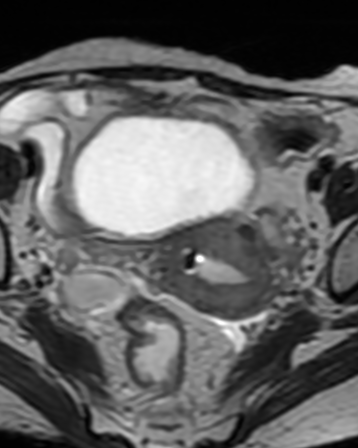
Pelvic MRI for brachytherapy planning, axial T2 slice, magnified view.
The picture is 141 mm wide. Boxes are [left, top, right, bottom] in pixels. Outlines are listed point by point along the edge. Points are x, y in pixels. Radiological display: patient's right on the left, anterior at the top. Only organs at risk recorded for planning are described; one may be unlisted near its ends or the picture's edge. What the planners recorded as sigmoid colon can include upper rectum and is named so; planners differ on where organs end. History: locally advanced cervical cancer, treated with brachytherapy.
Organs at risk on this slice: the bladder and the upper rectum/sigmoid. The upper rectum/sigmoid is seen to the patient's right of the midline.
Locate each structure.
The bladder is seen at outline 129,109 160,109 230,125 255,161 247,204 153,236 105,234 89,226 70,198 70,168 93,132 110,115.
The upper rectum/sigmoid is seen at outline 134,298 160,301 182,325 182,371 175,387 168,394 155,394 142,387 131,371 128,362 131,335 120,324 118,312.